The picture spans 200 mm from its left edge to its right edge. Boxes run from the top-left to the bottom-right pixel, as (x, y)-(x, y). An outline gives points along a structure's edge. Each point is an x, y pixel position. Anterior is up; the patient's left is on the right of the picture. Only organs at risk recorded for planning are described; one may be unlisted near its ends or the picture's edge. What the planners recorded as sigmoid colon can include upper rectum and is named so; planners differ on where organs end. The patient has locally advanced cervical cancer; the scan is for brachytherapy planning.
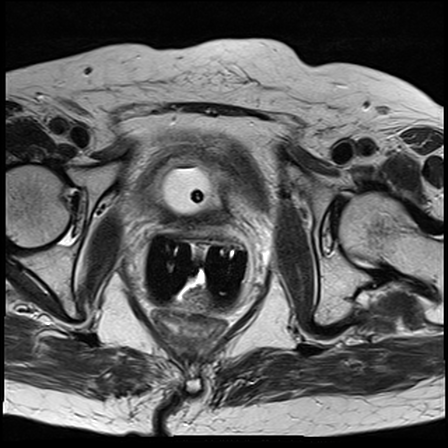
Pelvic MRI, T2-weighted axial section.
Level: about 1 cm below the center of the femoral heads. The bladder measures 61 x 42 mm (width x depth). The bladder and the rectum lie 39 mm apart at their closest.
[{"name": "bladder", "at": "outline (174, 133) (219, 136) (251, 151) (262, 174) (265, 207) (241, 193) (226, 192) (220, 226) (161, 220) (142, 212) (130, 195) (140, 161) (156, 142)"}, {"name": "rectum", "at": "outline (157, 310) (181, 311) (189, 315) (217, 318) (223, 321) (224, 328) (220, 335) (202, 350) (196, 353) (184, 353) (172, 346) (156, 329) (151, 315)"}, {"name": "right femoral head", "at": "outline (32, 167) (44, 167) (59, 178) (67, 221) (46, 245) (18, 247) (0, 235) (0, 174)"}]